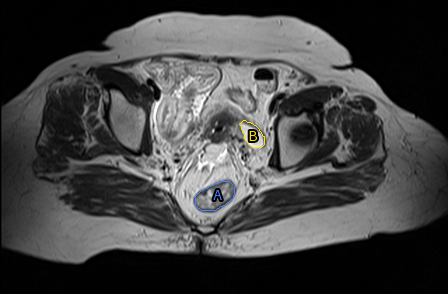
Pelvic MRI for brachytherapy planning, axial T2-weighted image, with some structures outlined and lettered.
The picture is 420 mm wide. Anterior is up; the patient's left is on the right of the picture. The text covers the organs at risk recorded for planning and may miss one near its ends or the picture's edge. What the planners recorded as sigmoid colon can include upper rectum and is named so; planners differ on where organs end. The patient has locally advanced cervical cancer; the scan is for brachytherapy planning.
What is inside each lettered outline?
A: rectum
B: bladder
Level: about 2.5 cm above the center of the femoral heads. The bladder measures 24 x 26 mm (width x depth). The rectum measures 38 x 29 mm (width x depth).